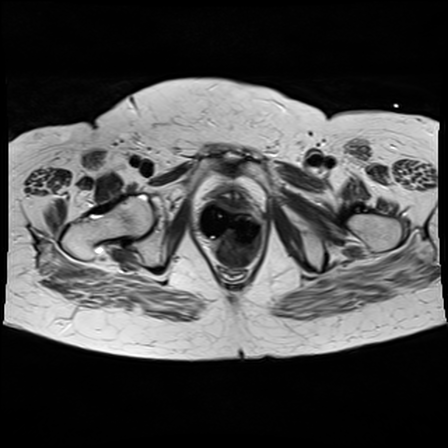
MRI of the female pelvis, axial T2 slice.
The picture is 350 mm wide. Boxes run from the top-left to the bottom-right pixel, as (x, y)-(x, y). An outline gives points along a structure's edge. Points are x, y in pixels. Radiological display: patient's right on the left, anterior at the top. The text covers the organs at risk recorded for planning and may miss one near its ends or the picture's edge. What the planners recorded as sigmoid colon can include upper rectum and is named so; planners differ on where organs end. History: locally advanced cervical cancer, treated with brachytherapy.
Level: about 2.5 cm below the center of the femoral heads. Organs at risk on this slice: the rectum. The rectum is 2.2 x 1.5 cm in width and depth here.
[{"name": "rectum", "at": "outline (223, 265) (234, 269) (238, 269) (240, 268) (244, 269) (245, 272) (244, 279) (238, 283) (230, 283) (227, 282) (226, 277) (220, 275) (219, 272) (220, 266)"}]